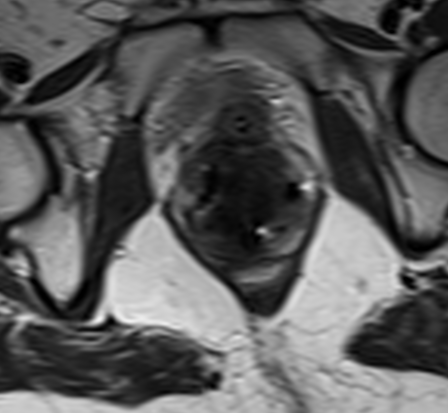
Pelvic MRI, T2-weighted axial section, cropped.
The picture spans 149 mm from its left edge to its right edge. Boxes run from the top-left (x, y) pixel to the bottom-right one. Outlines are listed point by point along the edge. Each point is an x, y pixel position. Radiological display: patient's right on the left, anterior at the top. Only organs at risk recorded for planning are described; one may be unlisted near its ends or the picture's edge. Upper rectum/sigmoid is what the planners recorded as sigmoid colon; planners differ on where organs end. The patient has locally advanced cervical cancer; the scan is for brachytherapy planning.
This slice includes the rectum. The rectum measures 25 x 19 mm (width x depth).
Rectum: outline 287,256 296,259 299,265 293,287 268,308 246,305 228,280 231,265 240,259 283,259.